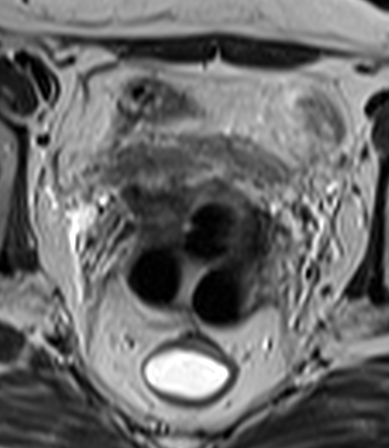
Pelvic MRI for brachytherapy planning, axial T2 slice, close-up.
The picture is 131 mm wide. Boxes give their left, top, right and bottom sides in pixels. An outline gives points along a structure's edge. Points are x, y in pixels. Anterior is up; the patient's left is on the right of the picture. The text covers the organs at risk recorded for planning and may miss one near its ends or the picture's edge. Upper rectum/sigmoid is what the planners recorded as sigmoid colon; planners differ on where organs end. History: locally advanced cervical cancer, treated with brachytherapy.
This slice cuts the urinary bladder in two places.
[{"name": "urinary bladder (part 1)", "at": "box left=103, top=131, right=288, bottom=185"}, {"name": "urinary bladder (part 2)", "at": "box left=110, top=79, right=191, bottom=137"}, {"name": "rectum", "at": "box left=141, top=333, right=233, bottom=408"}]